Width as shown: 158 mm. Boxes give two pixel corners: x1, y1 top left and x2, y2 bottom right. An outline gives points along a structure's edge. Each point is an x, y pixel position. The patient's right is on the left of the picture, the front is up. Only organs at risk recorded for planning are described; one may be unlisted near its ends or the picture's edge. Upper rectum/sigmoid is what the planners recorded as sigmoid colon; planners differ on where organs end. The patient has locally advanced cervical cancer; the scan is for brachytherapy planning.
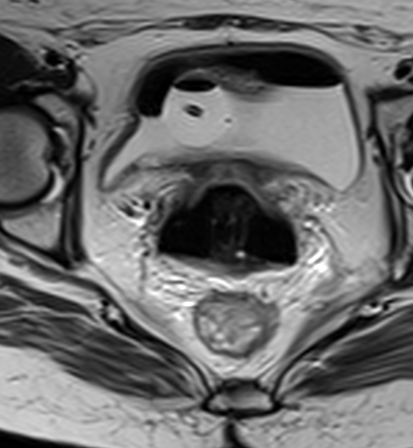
Pelvic MRI, axial T2-weighted image.
The urinary bladder measures 102 x 57 mm (width x depth).
The urinary bladder lies at outline 243,43 307,45 343,68 357,98 362,137 357,176 340,190 304,170 254,159 204,159 129,168 104,190 98,184 104,157 134,120 129,95 137,68 151,54 179,45.
The rectum lies at outline 212,293 254,295 273,304 279,318 254,348 243,354 215,351 198,332 198,307.